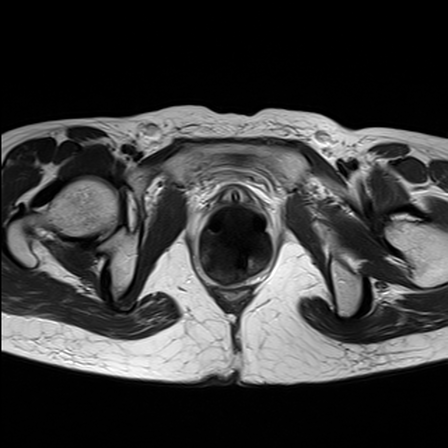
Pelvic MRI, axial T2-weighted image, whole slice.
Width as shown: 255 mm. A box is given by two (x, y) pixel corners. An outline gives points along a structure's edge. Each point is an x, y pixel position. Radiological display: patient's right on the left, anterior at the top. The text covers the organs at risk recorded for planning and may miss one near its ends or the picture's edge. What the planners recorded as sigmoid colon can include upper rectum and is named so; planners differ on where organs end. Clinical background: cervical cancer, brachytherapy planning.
Level: about 2 cm below the center of the femoral heads. Organs at risk on this image: the rectum. The rectum measures 21 x 8 mm (width x depth).
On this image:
- Rectum: outline (245, 287) (249, 287) (251, 291) (248, 294) (242, 296) (238, 300) (231, 300) (219, 296) (216, 293) (217, 289) (231, 291) (233, 290) (240, 290)